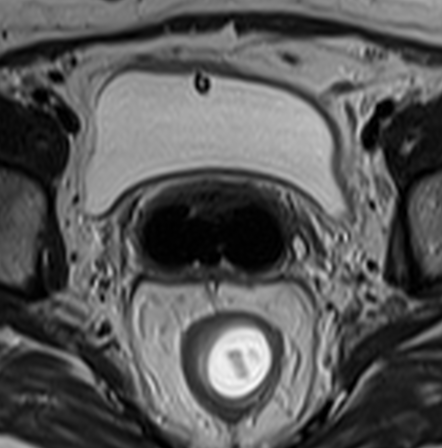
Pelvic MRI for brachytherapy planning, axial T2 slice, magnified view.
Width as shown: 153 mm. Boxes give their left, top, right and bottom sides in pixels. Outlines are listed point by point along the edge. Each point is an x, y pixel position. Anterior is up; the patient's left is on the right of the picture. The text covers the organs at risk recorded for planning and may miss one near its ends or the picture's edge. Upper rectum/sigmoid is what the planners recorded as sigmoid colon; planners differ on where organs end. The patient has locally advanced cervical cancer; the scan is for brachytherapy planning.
The bladder is 9.5 x 5.8 cm in width and depth on this image. The rectum measures 3.5 x 3.6 cm (width x depth).
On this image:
- Bladder: outline (134, 55) (232, 67) (320, 105) (339, 127) (339, 178) (355, 213) (336, 219) (288, 178) (238, 168) (153, 172) (112, 213) (93, 213) (83, 203) (83, 165) (96, 127) (93, 102)
- Rectum: outline (225, 314) (254, 314) (282, 333) (282, 361) (241, 415) (210, 405) (184, 377) (187, 336) (203, 320)